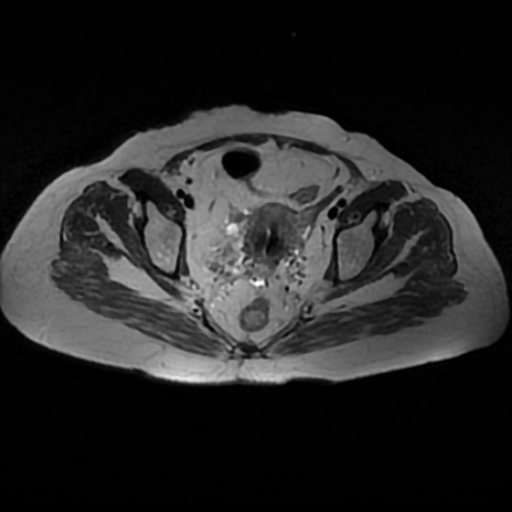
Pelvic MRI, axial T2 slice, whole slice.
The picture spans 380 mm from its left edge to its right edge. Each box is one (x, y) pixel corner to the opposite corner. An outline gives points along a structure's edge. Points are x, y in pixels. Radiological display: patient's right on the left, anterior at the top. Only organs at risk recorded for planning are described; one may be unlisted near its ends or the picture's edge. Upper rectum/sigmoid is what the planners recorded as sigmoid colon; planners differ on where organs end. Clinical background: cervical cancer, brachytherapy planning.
The slice passes about 2.5 cm above the center of the femoral heads. Organs at risk on this slice: the rectum. The rectum measures 2.2 x 2.4 cm (width x depth).
[{"name": "rectum", "at": "outline 257,298 266,299 269,302 268,321 258,330 246,330 241,326 241,313"}]